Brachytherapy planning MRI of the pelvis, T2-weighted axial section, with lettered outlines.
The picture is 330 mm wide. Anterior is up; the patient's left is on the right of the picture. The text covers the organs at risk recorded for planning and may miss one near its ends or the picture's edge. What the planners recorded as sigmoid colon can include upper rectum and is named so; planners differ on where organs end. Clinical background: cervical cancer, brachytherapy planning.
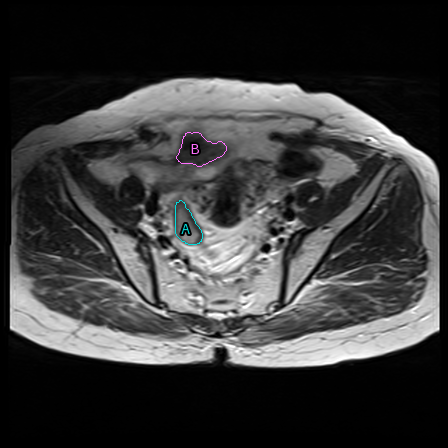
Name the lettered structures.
A: upper rectum/sigmoid colon
B: urinary bladder
The slice passes about 6 cm cranial to the center of the femoral heads. The urinary bladder is 37 x 26 mm in width and depth on this image. The upper rectum/sigmoid colon is seen to the patient's right of the midline.